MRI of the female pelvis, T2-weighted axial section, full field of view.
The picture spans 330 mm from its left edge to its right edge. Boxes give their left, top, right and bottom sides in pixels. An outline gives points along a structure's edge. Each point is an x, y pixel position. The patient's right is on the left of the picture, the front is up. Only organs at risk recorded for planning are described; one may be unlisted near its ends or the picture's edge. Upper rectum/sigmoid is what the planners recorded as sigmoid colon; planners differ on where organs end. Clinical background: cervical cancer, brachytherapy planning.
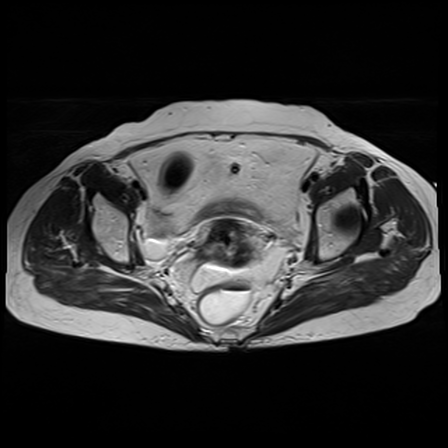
This image is taken about 2 cm cranial to the center of the femoral heads. Organs at risk on this image: the bladder and the rectum. The rectum is 41 x 33 mm in width and depth here. This slice cuts the bladder in two places.
[{"name": "bladder (part 1)", "at": "outline (219, 202) (244, 202) (252, 205) (262, 214) (263, 219) (262, 220) (256, 220) (237, 214) (233, 216) (209, 216) (205, 219) (202, 219) (195, 226) (191, 226) (189, 224) (205, 207)"}, {"name": "bladder (part 2)", "at": "box left=230, top=162, right=240, bottom=173"}, {"name": "rectum", "at": "outline (231, 280) (247, 280) (251, 284) (249, 301) (228, 322) (207, 324) (198, 308) (199, 294) (214, 283)"}]